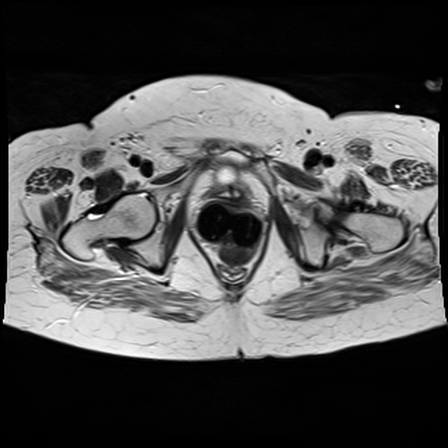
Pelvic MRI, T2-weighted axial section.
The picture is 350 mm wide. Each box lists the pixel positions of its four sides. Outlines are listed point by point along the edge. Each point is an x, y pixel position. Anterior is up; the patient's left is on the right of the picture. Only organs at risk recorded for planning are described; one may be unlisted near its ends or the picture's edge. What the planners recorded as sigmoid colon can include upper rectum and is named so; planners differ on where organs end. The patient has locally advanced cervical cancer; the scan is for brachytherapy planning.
Level: about 2 cm below the center of the femoral heads. The rectum is 22 x 11 mm in width and depth here.
On this image:
- Urinary bladder: outline (221, 163) (234, 165) (238, 171) (238, 179) (237, 182) (230, 184) (219, 192) (214, 193) (212, 192) (210, 185) (217, 171) (217, 167) (219, 164)
- Rectum: outline (223, 268) (231, 269) (233, 270) (241, 269) (244, 270) (245, 276) (244, 279) (241, 280) (230, 280) (228, 279) (224, 279) (221, 277) (219, 273) (220, 269)